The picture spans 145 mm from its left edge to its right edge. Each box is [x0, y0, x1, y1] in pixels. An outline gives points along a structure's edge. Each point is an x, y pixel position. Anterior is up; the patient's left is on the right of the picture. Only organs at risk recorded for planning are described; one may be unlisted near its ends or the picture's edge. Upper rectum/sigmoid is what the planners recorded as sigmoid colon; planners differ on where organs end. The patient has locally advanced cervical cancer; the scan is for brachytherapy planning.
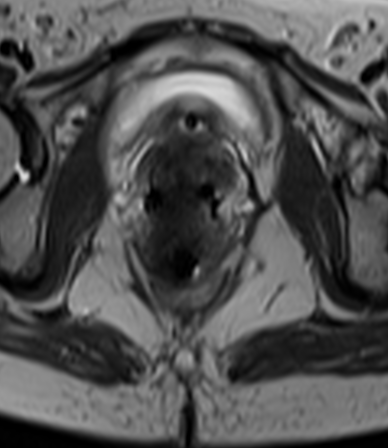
Brachytherapy planning MRI of the pelvis, axial T2 slice.
Organs at risk on this image: the urinary bladder. The urinary bladder is 6.1 x 3.2 cm in width and depth on this image.
The urinary bladder lies at outline 161,66 200,66 245,82 258,96 258,105 268,122 268,138 255,144 248,131 213,99 196,92 174,92 151,105 131,138 122,148 115,148 109,141 109,122 115,102 135,76.